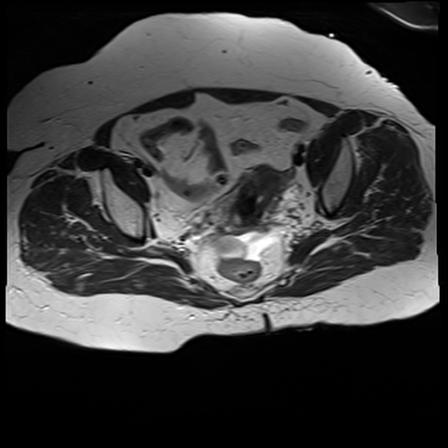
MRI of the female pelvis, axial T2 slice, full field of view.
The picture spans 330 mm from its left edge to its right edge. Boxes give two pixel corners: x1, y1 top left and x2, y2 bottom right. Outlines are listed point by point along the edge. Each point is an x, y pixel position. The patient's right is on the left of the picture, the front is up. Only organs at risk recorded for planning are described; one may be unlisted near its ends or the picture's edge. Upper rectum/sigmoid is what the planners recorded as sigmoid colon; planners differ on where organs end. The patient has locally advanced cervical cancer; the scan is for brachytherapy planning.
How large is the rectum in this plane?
The rectum is 31 x 18 mm in width and depth here.
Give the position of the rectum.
Box x1=218 y1=259 x2=259 y2=282.
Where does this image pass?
Level: about 4 cm cranial to the center of the femoral heads.
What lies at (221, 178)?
Urinary bladder.
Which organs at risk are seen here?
Organs at risk on this image: the urinary bladder and the rectum.